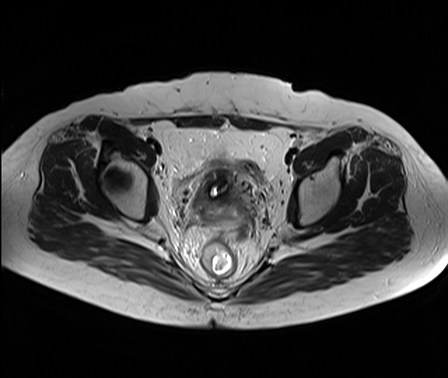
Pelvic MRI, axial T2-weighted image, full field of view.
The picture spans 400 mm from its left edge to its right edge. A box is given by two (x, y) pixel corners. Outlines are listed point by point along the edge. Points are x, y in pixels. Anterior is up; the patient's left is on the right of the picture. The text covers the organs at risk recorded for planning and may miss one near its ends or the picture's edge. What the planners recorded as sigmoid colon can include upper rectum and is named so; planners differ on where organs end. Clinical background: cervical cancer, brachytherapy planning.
The slice passes about 3 cm cranial to the center of the femoral heads. Organs at risk on this image: the urinary bladder and the rectum. The rectum is 3.0 x 3.6 cm in width and depth here.
The urinary bladder is seen at box (234, 160)-(266, 184).
The rectum lies at box (202, 238)-(234, 278).